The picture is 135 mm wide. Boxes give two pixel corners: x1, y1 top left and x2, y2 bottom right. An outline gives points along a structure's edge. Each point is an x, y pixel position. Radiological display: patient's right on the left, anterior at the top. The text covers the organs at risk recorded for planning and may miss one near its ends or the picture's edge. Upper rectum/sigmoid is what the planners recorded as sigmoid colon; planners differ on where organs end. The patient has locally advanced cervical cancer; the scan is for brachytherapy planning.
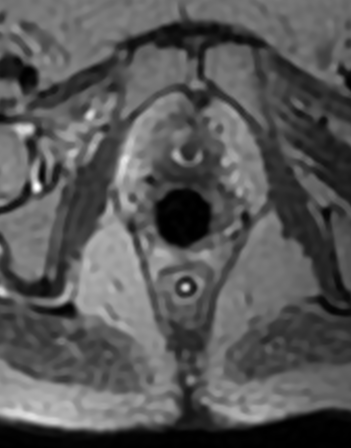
Pelvic MRI, T2-weighted axial section, close-up.
The rectum is 20 x 24 mm in width and depth here.
Positions:
- Rectum: outline 184,264 199,264 209,274 201,308 188,324 174,318 159,287 159,276 166,268